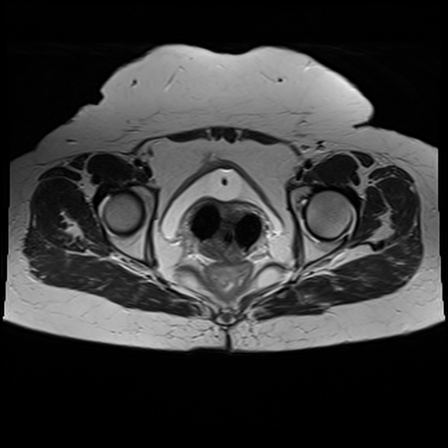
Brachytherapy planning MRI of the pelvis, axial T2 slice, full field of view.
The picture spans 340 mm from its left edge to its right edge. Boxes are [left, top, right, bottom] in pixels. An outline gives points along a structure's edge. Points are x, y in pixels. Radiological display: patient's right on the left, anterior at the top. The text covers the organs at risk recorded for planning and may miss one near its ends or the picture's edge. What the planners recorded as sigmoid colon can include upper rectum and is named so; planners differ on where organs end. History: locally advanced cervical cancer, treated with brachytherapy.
The slice passes about 1 cm cranial to the center of the femoral heads. This slice includes the bladder, the rectum and both femoral heads.
[{"name": "bladder", "at": "outline 216,160 235,163 261,189 283,221 280,233 272,230 262,210 251,202 235,198 219,200 207,195 188,207 172,241 164,237 160,228 161,214 174,192 191,175"}, {"name": "rectum", "at": "box [206, 260, 251, 299]"}, {"name": "right femoral head", "at": "box [105, 195, 139, 233]"}, {"name": "left femoral head", "at": "box [308, 192, 350, 236]"}]